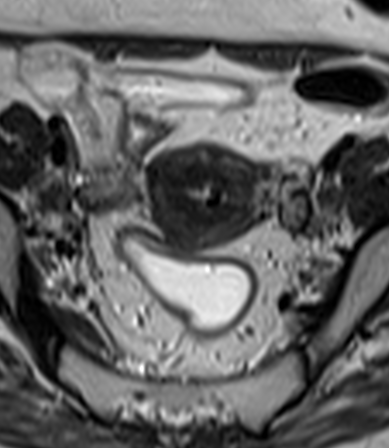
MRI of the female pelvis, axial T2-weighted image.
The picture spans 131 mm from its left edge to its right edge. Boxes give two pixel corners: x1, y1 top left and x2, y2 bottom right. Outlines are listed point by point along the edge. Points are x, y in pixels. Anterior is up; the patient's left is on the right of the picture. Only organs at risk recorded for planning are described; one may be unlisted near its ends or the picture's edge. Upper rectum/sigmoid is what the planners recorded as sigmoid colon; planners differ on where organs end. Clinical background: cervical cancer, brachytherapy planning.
This slice includes the upper rectum/sigmoid colon. The upper rectum/sigmoid colon lies across the midline.
[{"name": "upper rectum/sigmoid colon", "at": "box x1=117 y1=223 x2=253 y2=332"}]